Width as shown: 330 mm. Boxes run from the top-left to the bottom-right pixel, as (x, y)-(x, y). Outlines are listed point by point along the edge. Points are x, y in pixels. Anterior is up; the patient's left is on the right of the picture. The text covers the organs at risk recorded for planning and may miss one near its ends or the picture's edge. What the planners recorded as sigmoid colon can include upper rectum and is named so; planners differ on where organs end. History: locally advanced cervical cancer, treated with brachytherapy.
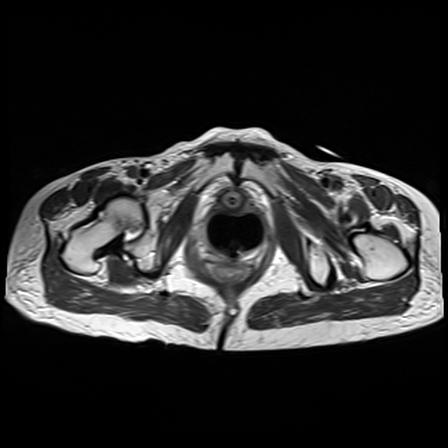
Pelvic MRI for brachytherapy planning, axial T2-weighted image.
This image is taken about 2 cm caudal to the center of the femoral heads. This slice includes the rectum. The rectum measures 44 x 19 mm (width x depth).
[{"name": "rectum", "at": "box (196, 260)-(255, 285)"}]